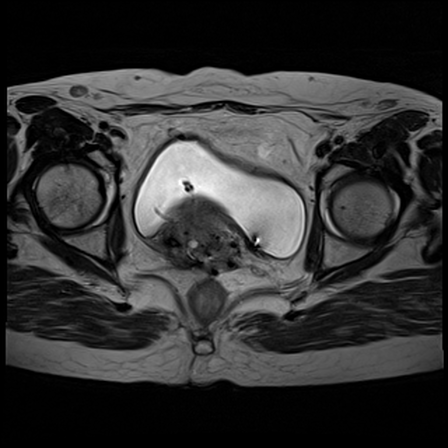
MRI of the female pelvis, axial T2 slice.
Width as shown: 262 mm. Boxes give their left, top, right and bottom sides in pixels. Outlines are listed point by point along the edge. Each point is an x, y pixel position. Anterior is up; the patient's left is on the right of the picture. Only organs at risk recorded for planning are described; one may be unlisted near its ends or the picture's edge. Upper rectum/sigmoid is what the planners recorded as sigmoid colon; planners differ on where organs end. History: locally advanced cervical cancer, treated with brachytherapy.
This image is taken about 1 cm above the center of the femoral heads. The rectum measures 2.0 x 2.6 cm (width x depth). A gap of 30 mm separates the bladder from the rectum on this image.
Bladder: outline (177, 135) (196, 135) (223, 158) (293, 184) (303, 198) (298, 251) (290, 256) (265, 255) (249, 242) (233, 217) (210, 199) (181, 202) (154, 237) (136, 228) (135, 191) (140, 174) (151, 154).
The rectum lies at outline (209, 280) (213, 280) (221, 286) (224, 291) (224, 301) (216, 317) (210, 322) (202, 324) (193, 315) (191, 307) (191, 293) (199, 283).
The right femoral head occupies outline (63, 164) (74, 164) (93, 172) (102, 185) (102, 200) (98, 216) (74, 230) (62, 230) (49, 226) (37, 202) (37, 188) (42, 174).
The left femoral head is seen at outline (353, 182) (371, 182) (388, 199) (385, 223) (374, 233) (349, 233) (333, 217) (333, 199) (336, 193).